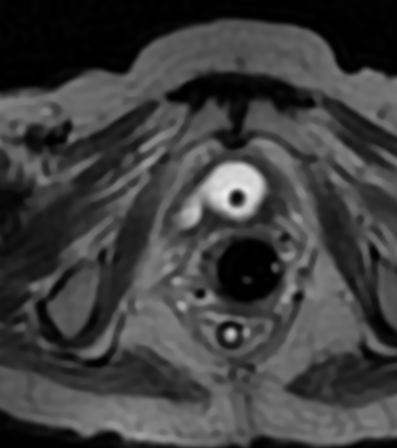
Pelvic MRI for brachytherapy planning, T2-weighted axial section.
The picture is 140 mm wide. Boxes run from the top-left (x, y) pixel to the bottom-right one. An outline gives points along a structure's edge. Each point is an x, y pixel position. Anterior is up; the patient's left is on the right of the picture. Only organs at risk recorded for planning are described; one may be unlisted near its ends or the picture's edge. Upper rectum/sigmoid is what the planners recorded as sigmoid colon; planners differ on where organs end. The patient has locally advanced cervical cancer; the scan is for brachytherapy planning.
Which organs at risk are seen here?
Organs at risk on this image: the urinary bladder and the rectum.
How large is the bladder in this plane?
The urinary bladder measures 3.9 x 2.7 cm (width x depth).
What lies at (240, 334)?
Rectum.
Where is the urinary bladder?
Box (166, 155) to (276, 230).
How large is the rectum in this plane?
The rectum measures 3.3 x 2.0 cm (width x depth).